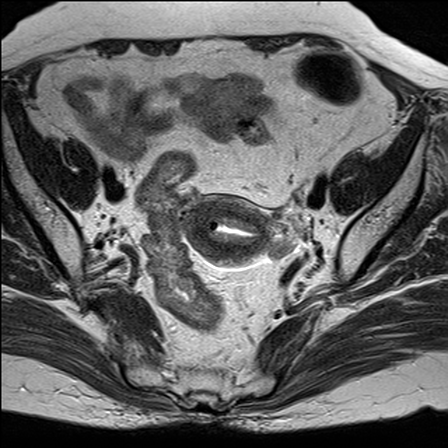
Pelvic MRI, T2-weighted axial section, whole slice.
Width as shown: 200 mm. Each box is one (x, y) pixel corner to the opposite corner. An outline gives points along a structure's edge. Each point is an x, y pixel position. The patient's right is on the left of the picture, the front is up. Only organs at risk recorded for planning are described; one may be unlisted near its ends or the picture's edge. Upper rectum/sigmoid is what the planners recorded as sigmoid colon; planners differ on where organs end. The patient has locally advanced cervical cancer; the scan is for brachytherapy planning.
The slice passes about 4.5 cm above the center of the femoral heads. Organs at risk on this image: the upper rectum/sigmoid colon. The upper rectum/sigmoid colon lies to the patient's right of the midline.
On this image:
- Upper rectum/sigmoid colon: box (136, 153) to (222, 327)